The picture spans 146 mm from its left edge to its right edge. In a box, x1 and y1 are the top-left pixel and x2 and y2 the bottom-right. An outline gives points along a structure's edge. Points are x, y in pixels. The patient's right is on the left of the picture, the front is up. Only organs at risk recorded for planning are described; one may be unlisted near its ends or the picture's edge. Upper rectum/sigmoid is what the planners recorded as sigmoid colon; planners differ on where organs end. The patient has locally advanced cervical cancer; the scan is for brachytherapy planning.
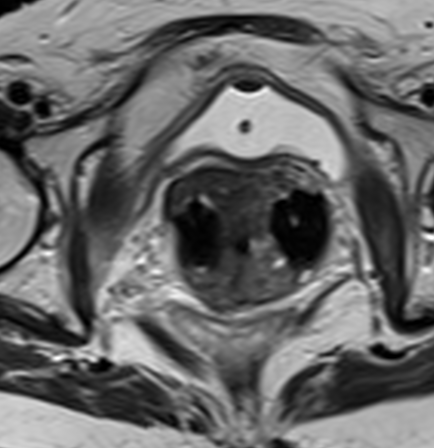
Pelvic MRI for brachytherapy planning, axial T2-weighted image, magnified view.
The bladder measures 75 x 51 mm (width x depth). The rectum is 42 x 21 mm in width and depth here.
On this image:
- Bladder: outline 235,66 265,69 330,112 351,142 351,176 333,182 308,161 281,152 265,158 198,152 161,173 148,207 133,213 133,188 161,136 219,72
- Rectum: outline 176,305 213,321 244,321 268,311 290,311 293,317 247,364 231,364 188,339 170,321